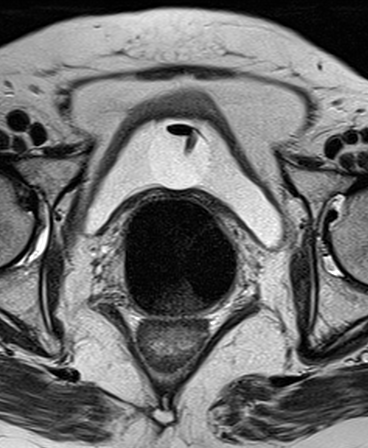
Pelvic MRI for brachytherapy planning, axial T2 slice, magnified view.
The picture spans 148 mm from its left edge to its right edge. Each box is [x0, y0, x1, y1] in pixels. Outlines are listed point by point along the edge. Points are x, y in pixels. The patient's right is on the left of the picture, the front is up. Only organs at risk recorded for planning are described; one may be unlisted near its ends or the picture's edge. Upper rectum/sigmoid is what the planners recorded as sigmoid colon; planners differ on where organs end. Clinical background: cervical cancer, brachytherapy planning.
Organs at risk on this slice: the bladder and the rectum. The bladder is 84 x 66 mm in width and depth on this image. A gap of 37 mm separates the bladder from the rectum on this image.
On this image:
- Bladder: outline 174,86 199,89 223,112 254,173 286,215 288,233 279,247 261,244 235,212 192,187 145,190 94,233 81,233 80,216 112,136 134,103
- Rectum: box [137, 319, 210, 371]